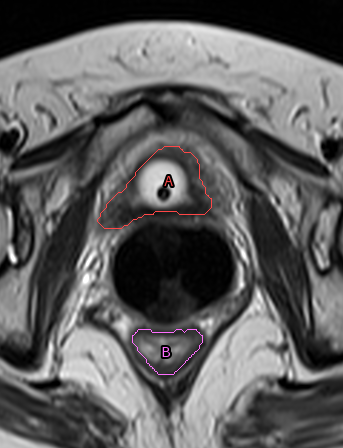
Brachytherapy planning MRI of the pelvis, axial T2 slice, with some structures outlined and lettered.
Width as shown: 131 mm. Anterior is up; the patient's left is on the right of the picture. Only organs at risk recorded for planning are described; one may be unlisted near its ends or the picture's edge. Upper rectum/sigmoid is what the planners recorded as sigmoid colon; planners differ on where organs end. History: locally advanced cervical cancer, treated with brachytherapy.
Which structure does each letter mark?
A: urinary bladder
B: rectum